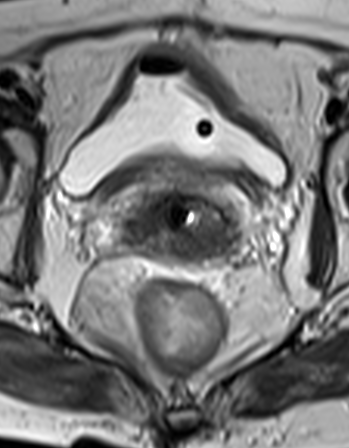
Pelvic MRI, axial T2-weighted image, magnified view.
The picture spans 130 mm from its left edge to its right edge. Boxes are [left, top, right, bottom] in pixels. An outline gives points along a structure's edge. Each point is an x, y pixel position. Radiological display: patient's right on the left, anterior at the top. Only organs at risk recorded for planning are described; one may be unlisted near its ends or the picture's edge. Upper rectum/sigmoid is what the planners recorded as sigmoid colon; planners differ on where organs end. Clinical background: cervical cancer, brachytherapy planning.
Organs at risk on this slice: the bladder and the rectum. The bladder is 88 x 59 mm in width and depth on this image. The rectum measures 36 x 37 mm (width x depth). The bladder and the rectum lie 38 mm apart at their closest.
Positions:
- Bladder: box [56, 40, 291, 198]
- Rectum: box [134, 276, 229, 375]